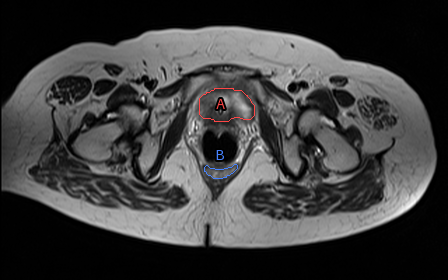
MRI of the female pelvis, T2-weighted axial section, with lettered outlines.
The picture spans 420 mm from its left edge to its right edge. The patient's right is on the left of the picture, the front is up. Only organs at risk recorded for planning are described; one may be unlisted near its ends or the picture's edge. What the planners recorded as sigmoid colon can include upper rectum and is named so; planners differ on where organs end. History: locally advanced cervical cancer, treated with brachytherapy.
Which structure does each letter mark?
A: bladder
B: rectum
Level: about 2 cm caudal to the center of the femoral heads.